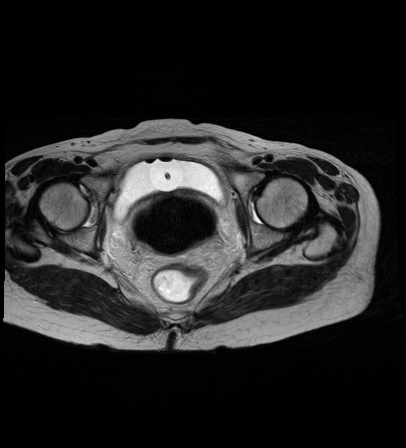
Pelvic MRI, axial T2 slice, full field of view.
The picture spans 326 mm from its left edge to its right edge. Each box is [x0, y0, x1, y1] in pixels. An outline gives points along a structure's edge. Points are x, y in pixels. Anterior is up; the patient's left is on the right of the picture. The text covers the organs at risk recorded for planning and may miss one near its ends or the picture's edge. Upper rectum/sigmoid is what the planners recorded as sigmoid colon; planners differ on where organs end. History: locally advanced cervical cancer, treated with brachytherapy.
This image is taken near the center of the femoral heads. Organs at risk on this slice: the urinary bladder, the rectum and both femoral heads. The urinary bladder and the rectum lie 47 mm apart at their closest. On this section the femoral heads are 4.2 cm (right) and 4.5 cm (left) across.
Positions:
- Urinary bladder: outline 143,157 181,157 206,164 217,173 225,187 227,203 220,206 203,193 178,189 141,199 123,221 115,222 111,218 111,209 118,195 118,181 131,164
- Rectum: outline 172,262 184,264 190,268 203,267 207,271 205,281 186,301 166,301 152,287 152,273 156,269
- Right femoral head: outline 57,181 72,184 87,202 86,218 73,229 58,229 40,214 39,202 44,189
- Left femoral head: outline 276,178 290,178 306,191 302,214 289,227 271,226 256,213 256,201 266,186